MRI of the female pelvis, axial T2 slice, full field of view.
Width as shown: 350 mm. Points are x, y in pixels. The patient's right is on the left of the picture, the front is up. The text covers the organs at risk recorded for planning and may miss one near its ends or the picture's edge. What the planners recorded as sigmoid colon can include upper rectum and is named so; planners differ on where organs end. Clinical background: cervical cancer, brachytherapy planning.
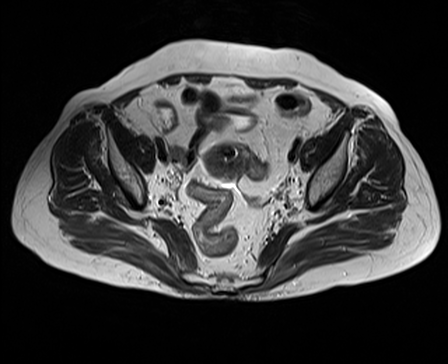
This image is taken about 4.5 cm above the center of the femoral heads.
The upper rectum/sigmoid colon lies at (217, 202).